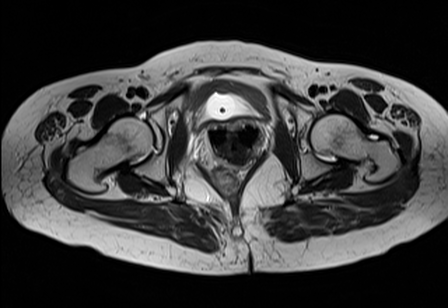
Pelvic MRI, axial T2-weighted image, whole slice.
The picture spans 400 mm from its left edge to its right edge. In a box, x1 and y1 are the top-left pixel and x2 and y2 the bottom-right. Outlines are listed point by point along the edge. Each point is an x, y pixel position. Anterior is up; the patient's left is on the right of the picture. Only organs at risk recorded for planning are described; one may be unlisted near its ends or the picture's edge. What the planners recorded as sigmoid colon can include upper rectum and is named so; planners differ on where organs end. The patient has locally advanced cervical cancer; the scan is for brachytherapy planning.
Level: about 1.5 cm below the center of the femoral heads. This slice includes the bladder and the rectum. The bladder measures 7.1 x 4.6 cm (width x depth). The bladder and the rectum lie 36 mm apart at their closest.
Positions:
- Bladder: box x1=190 y1=78 x2=269 y2=129
- Rectum: box x1=206 y1=167 x2=238 y2=196